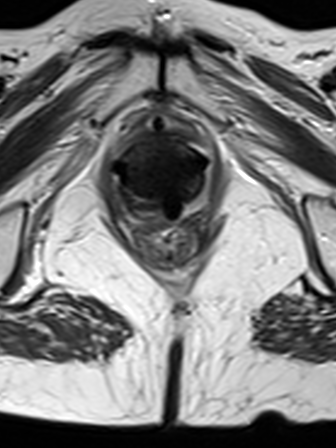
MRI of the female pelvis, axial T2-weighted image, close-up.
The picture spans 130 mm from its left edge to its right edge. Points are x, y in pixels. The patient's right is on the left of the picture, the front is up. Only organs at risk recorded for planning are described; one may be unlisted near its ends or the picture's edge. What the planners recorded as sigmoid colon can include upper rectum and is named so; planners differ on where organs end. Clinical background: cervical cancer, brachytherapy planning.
This slice includes the rectum. The rectum is 3.0 x 2.2 cm in width and depth here.
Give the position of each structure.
The rectum is seen at (178, 246).